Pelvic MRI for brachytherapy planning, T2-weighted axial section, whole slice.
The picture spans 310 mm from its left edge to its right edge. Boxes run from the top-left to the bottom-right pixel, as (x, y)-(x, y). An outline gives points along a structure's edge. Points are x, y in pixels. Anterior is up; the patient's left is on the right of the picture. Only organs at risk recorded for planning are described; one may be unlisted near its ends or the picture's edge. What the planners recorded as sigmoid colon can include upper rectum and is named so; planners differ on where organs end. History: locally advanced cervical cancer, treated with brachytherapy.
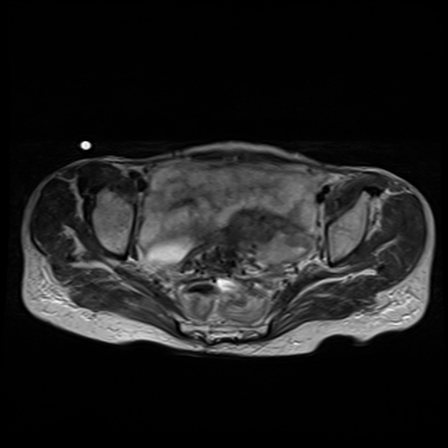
This image is taken about 3 cm cranial to the center of the femoral heads. This slice includes the bladder and the upper rectum/sigmoid. The bladder is 39 x 23 mm in width and depth on this image. The upper rectum/sigmoid lies across the midline.
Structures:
- Bladder: outline (177, 233) (185, 233) (200, 241) (175, 265) (150, 262) (146, 256) (149, 245) (160, 238)
- Upper rectum/sigmoid: outline (209, 279) (234, 279) (258, 291) (263, 298) (262, 314) (252, 321) (231, 319) (221, 315) (216, 307) (202, 318) (186, 314) (175, 298) (177, 283)